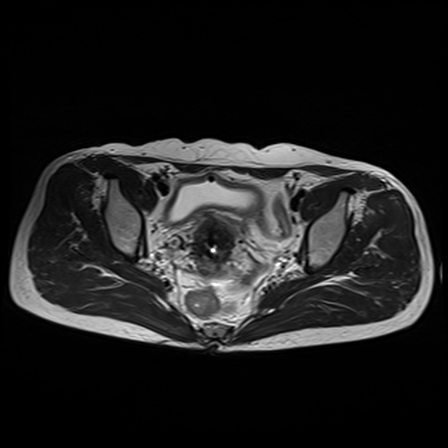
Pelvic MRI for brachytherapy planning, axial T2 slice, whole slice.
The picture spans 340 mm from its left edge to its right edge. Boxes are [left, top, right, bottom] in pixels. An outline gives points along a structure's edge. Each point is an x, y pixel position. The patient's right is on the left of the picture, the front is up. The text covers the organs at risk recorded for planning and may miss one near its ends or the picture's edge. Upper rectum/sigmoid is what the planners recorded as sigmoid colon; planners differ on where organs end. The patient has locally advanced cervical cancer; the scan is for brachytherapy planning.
This image is taken about 2.5 cm cranial to the center of the femoral heads. This slice includes the urinary bladder and the rectum. The urinary bladder measures 75 x 41 mm (width x depth). The rectum measures 26 x 22 mm (width x depth).
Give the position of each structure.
The urinary bladder is seen at box [164, 174, 262, 227].
The rectum occupies box [186, 287, 219, 315].